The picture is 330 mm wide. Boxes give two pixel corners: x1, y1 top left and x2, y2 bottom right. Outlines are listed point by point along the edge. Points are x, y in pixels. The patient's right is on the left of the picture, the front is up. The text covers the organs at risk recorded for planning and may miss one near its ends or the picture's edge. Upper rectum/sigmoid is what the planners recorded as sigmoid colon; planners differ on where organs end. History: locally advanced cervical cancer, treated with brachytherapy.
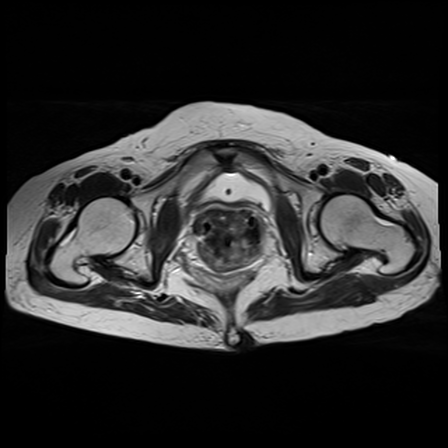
Brachytherapy planning MRI of the pelvis, axial T2-weighted image, whole slice.
This image is taken about 1 cm below the center of the femoral heads. This slice includes the bladder and the rectum. The rectum is 4.1 x 1.5 cm in width and depth here. A gap of 44 mm separates the bladder from the rectum on this image.
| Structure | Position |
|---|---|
| bladder | outline 227,165 261,178 270,192 272,209 269,212 249,202 233,205 209,202 196,209 189,205 189,199 205,182 |
| rectum | outline 247,269 249,270 249,273 235,286 230,289 221,289 220,287 216,287 205,282 195,273 196,270 203,270 212,276 216,276 217,277 227,277 228,276 237,275 |